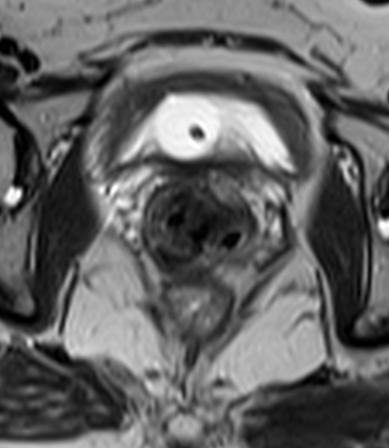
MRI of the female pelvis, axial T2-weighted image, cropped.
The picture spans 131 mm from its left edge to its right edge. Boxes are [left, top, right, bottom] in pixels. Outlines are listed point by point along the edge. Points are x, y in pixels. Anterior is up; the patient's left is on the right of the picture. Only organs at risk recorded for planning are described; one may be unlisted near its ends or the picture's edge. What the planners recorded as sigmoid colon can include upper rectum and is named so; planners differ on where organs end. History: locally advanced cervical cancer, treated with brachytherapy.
The rectum measures 24 x 17 mm (width x depth). A gap of 42 mm separates the urinary bladder from the rectum on this image.
Positions:
- Urinary bladder: box [96, 72, 305, 174]
- Rectum: box [162, 285, 233, 336]